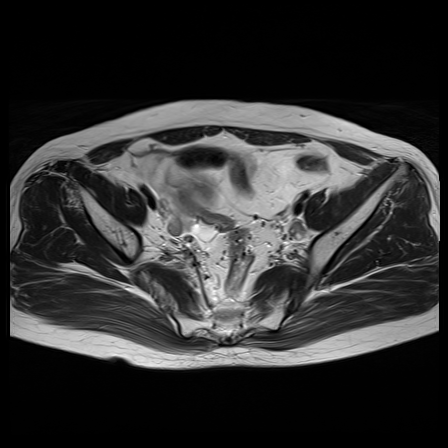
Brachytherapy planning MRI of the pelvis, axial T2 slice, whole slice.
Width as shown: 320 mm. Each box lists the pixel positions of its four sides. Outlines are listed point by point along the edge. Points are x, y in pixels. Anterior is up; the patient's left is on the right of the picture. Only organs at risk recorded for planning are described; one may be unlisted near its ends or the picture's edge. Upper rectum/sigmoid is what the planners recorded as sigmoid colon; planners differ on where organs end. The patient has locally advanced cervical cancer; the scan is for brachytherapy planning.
This image is taken about 4.5 cm cranial to the center of the femoral heads. Organs at risk on this image: the upper rectum/sigmoid. The upper rectum/sigmoid lies across the midline.
The upper rectum/sigmoid lies at outline (197, 210) (218, 211) (227, 216) (235, 227) (249, 229) (247, 243) (252, 247) (254, 260) (244, 287) (239, 292) (229, 293) (225, 288) (225, 279) (231, 263) (228, 238) (215, 228) (204, 224) (196, 216).